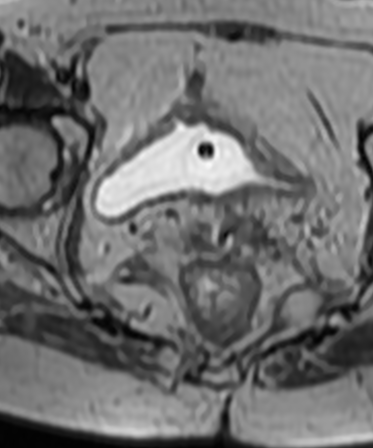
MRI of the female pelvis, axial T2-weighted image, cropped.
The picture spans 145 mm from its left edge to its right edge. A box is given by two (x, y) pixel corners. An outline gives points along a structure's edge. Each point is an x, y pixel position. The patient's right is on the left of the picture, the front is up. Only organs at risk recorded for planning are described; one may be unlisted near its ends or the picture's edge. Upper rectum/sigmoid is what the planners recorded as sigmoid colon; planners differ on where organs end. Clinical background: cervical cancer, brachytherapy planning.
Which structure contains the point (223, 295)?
Rectum.
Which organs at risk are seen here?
Organs at risk on this image: the urinary bladder and the rectum.
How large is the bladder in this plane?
The urinary bladder is 8.6 x 6.3 cm in width and depth on this image.
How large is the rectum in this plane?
The rectum is 3.2 x 3.3 cm in width and depth here.
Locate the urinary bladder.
Outline (198, 58) (208, 75) (204, 103) (215, 116) (278, 151) (313, 180) (313, 190) (167, 198) (122, 219) (97, 215) (95, 192) (105, 163) (163, 114).